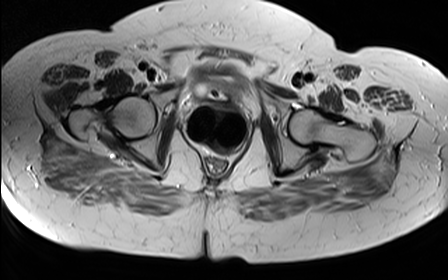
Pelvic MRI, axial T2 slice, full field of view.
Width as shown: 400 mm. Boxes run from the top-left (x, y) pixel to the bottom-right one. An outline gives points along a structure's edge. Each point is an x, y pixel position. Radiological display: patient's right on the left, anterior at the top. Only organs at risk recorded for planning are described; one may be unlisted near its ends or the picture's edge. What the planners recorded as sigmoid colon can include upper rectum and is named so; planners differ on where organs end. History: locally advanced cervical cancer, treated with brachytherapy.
This image is taken about 1 cm below the center of the femoral heads. The bladder is 5.2 x 3.0 cm in width and depth on this image. The rectum measures 2.1 x 1.6 cm (width x depth). A gap of 53 mm separates the bladder from the rectum on this image.
The bladder occupies box (190, 66) to (248, 98).
The rectum occupies box (204, 157) to (227, 174).